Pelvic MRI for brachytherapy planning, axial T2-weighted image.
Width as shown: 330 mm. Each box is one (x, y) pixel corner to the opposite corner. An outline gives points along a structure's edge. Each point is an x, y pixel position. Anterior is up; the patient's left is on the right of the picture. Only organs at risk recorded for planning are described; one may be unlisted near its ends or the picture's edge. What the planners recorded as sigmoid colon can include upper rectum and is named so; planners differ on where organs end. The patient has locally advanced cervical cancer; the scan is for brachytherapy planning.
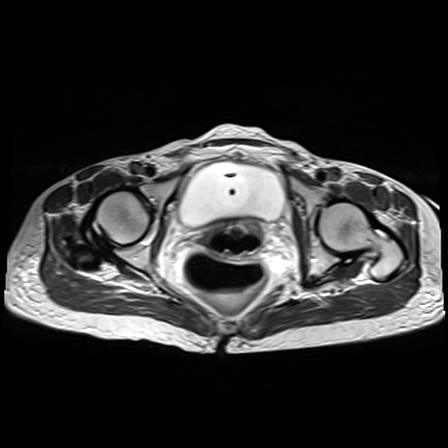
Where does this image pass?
Level: near the widest part of the femoral heads.
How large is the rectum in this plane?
The rectum is 67 x 46 mm in width and depth here.
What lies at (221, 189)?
Urinary bladder.
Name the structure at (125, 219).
Right femoral head.
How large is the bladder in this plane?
The urinary bladder measures 77 x 49 mm (width x depth).
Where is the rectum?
Box (178, 251) to (268, 313).